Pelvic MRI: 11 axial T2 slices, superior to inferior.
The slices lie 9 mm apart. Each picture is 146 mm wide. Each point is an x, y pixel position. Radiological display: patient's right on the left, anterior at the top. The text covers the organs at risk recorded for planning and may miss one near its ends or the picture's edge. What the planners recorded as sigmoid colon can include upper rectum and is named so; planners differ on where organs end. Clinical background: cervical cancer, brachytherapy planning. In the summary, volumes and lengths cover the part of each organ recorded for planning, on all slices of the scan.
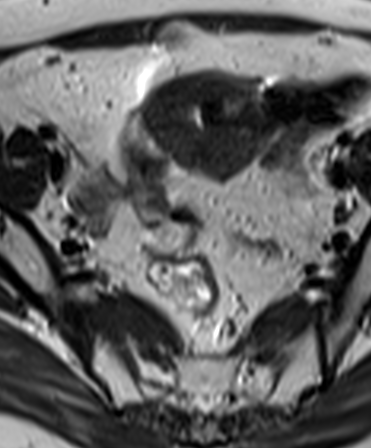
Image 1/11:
Points: upper rectum/sigmoid colon (189, 284).
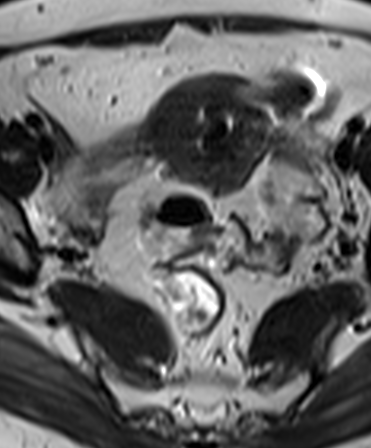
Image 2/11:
Points: upper rectum/sigmoid colon (176, 230). The upper rectum/sigmoid colon lies across the midline.
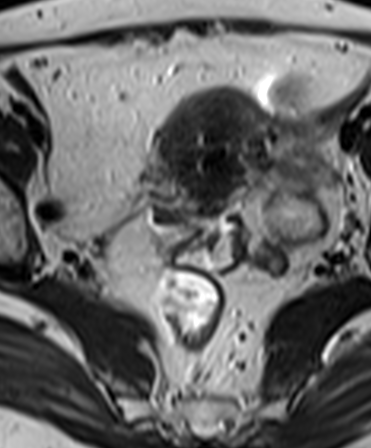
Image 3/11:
Points: upper rectum/sigmoid colon (189, 287). The upper rectum/sigmoid colon lies across the midline.
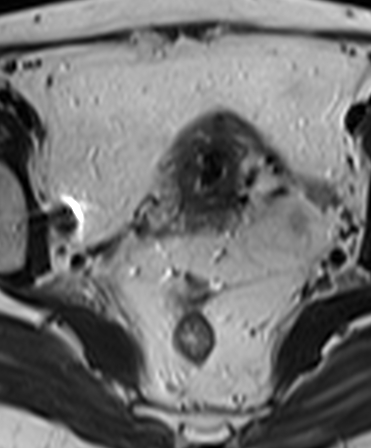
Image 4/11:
Points: rectum (195, 338). The rectum measures 18 x 35 mm (width x depth).
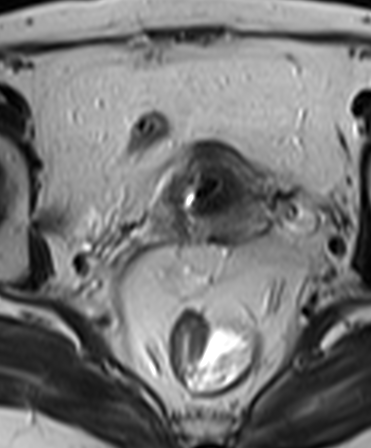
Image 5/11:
Points: urinary bladder (151, 125), rectum (208, 354).
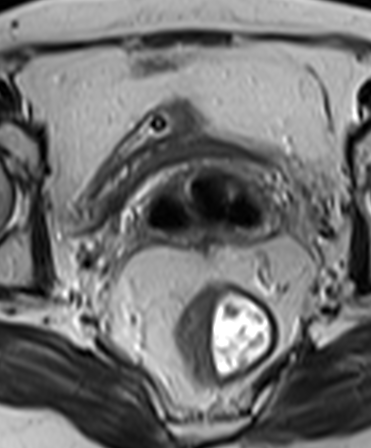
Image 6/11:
Points: urinary bladder (179, 132), rectum (221, 332).
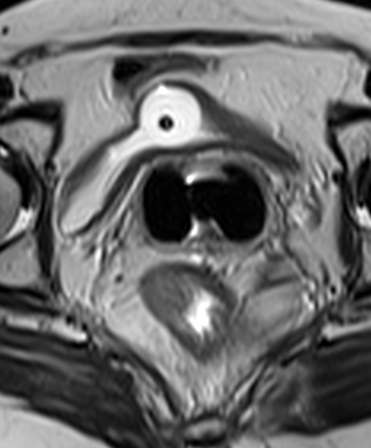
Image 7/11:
Points: urinary bladder (170, 112), rectum (195, 300). The rectum is 41 x 41 mm in width and depth here. A gap of 28 mm separates the urinary bladder from the rectum on this image.
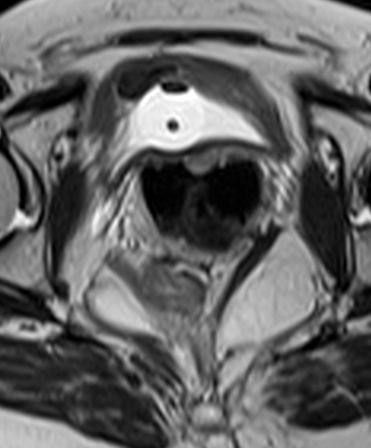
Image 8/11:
Points: urinary bladder (167, 103), rectum (179, 287). The urinary bladder is 80 x 58 mm in width and depth on this image.
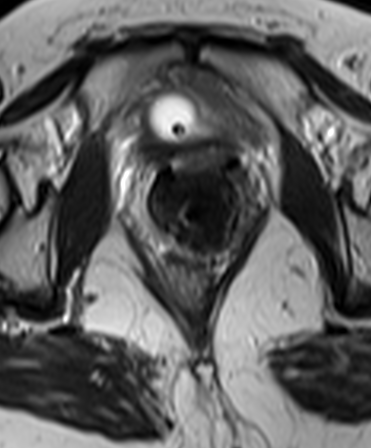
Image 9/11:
Points: urinary bladder (179, 109), rectum (189, 281). The urinary bladder is 36 x 35 mm in width and depth on this image.
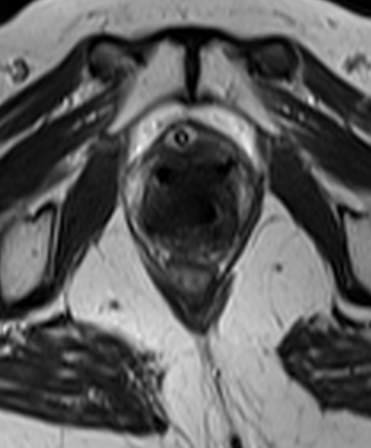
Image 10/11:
Points: rectum (195, 281). The rectum is 21 x 15 mm in width and depth here.
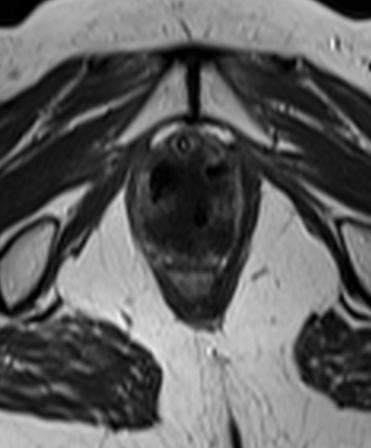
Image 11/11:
Points: rectum (195, 284). The rectum is 24 x 15 mm in width and depth here.
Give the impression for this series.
The urinary bladder takes up about 67 mL and is 4.5 cm tall as recorded. Rectum, recorded part: about 48 mL over 7.2 cm. Upper rectum/sigmoid colon, recorded part: about 39 mL over 2.7 cm in height. The rectum is deepest on image 6 (41 mm front to back).